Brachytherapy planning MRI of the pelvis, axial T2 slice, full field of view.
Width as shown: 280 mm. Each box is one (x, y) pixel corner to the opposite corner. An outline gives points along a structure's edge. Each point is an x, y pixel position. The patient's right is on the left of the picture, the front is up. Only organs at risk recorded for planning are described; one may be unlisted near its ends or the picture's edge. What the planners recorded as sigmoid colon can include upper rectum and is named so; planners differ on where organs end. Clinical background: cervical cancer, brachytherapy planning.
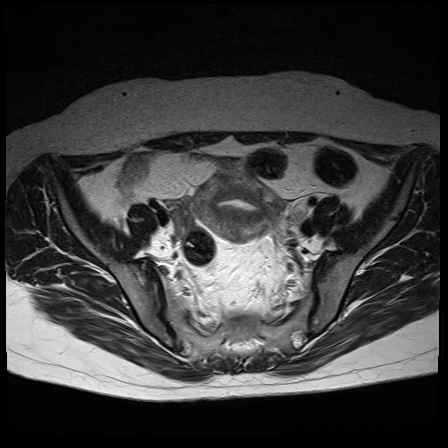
Level: about 7 cm cranial to the center of the femoral heads. The upper rectum/sigmoid lies to the patient's right of the midline.
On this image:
- Upper rectum/sigmoid: outline 186,196 193,208 194,221 208,230 216,244 214,255 200,266 190,262 174,242 172,222 162,204 165,197